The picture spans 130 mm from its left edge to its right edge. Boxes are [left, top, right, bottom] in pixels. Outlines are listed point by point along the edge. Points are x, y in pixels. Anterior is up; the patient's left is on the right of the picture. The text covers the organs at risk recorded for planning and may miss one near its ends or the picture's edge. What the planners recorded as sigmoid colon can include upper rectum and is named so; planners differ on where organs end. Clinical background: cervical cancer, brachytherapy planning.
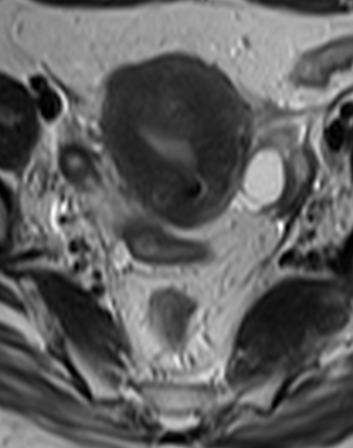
MRI of the female pelvis, axial T2 slice, magnified view.
The upper rectum/sigmoid colon appears as two separate parts on this slice.
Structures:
- Upper rectum/sigmoid colon (part 1): outline 127,222 147,226 161,236 168,236 181,243 198,243 205,249 205,256 195,266 175,266 158,260 144,260 120,232
- Upper rectum/sigmoid colon (part 2): outline 158,287 175,287 192,300 192,314 175,344 168,344 151,321 151,294